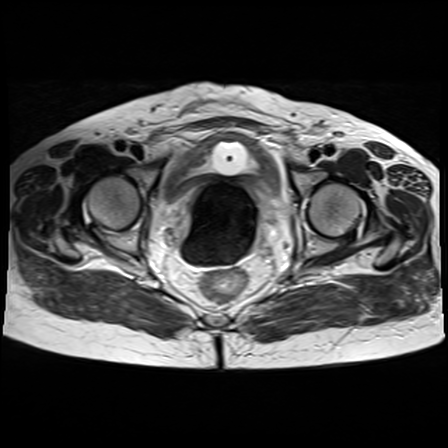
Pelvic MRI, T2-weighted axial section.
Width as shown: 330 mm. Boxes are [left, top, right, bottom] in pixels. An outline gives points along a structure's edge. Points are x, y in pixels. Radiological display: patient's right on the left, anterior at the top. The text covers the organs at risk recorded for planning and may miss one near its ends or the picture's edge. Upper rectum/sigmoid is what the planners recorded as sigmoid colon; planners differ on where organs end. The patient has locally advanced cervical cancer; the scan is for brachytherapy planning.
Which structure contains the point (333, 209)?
Left femoral head.
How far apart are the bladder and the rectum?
A gap of 57 mm separates the urinary bladder from the rectum on this image.
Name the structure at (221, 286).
Rectum.
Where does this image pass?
The slice passes near the widest part of the femoral heads.
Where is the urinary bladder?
Box [164, 132, 282, 202].
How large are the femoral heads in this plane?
On this section the femoral heads are 4.2 cm (right) and 3.8 cm (left) across.